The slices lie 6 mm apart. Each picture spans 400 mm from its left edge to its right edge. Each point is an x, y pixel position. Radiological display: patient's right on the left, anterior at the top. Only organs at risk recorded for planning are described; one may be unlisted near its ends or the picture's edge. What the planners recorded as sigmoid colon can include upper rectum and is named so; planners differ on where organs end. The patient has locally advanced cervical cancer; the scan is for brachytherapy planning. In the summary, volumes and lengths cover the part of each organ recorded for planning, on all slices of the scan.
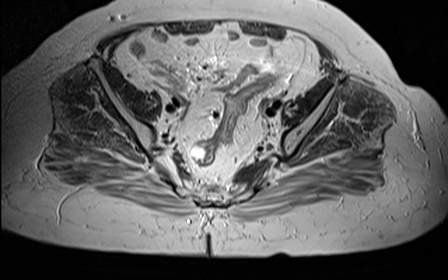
Pelvic MRI: 16 axial T2-weighted images, ordered from superior to inferior.
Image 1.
The slice passes about 5 cm above the center of the femoral heads. Points: upper rectum/sigmoid (237, 104). The upper rectum/sigmoid is seen across the midline.
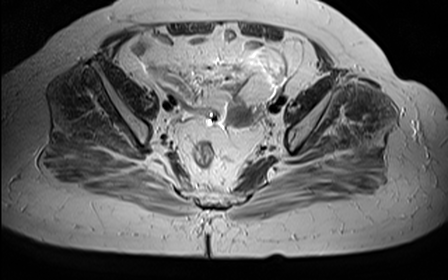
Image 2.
This image is taken about 4 cm above the center of the femoral heads. Points: rectum (203, 151).
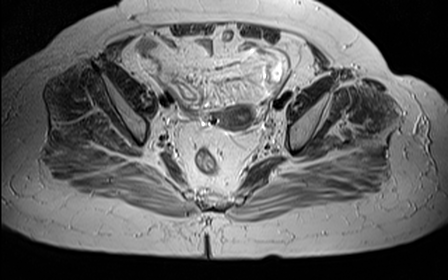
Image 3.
Level: about 3.5 cm cranial to the center of the femoral heads. Points: rectum (205, 161).
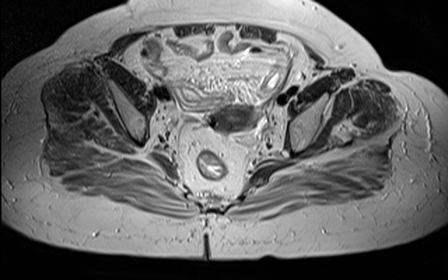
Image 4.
This image is taken about 3 cm above the center of the femoral heads. Points: rectum (210, 165).
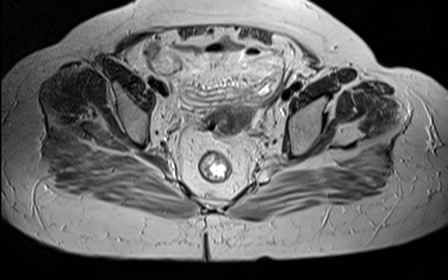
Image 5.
Level: about 2.5 cm above the center of the femoral heads. Points: rectum (213, 167).
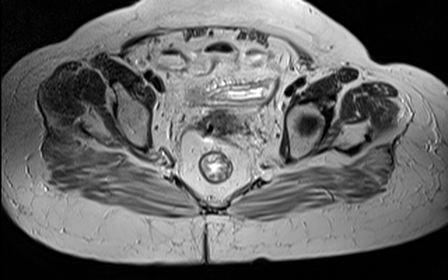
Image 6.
The slice passes about 2 cm cranial to the center of the femoral heads. Points: rectum (216, 168).
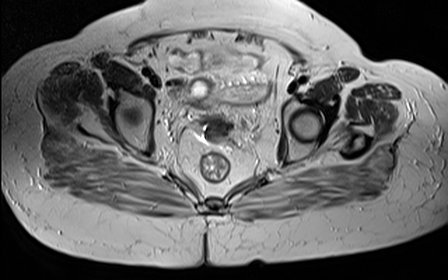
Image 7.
Level: about 1 cm above the center of the femoral heads. Points: bladder (189, 91), rectum (214, 167), left femoral head (307, 125). A gap of 47 mm separates the bladder from the rectum on this image.
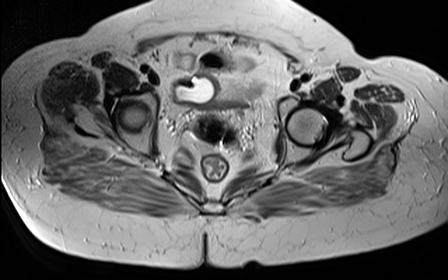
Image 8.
The slice passes about 0.5 cm above the center of the femoral heads. Points: bladder (203, 86), rectum (214, 168), right femoral head (133, 116), left femoral head (305, 125). A gap of 46 mm separates the bladder from the rectum on this image.
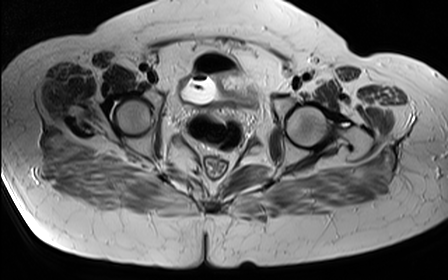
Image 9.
This image is taken near the center of the femoral heads. Points: bladder (216, 76), rectum (214, 168), right femoral head (133, 116), left femoral head (305, 128).
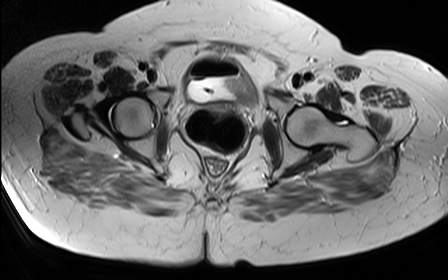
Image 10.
Level: about 0.5 cm caudal to the center of the femoral heads. Points: bladder (214, 77), rectum (216, 167), right femoral head (133, 118).
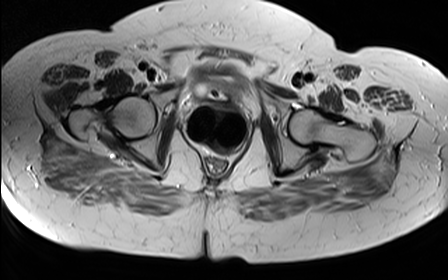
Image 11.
This image is taken about 1 cm caudal to the center of the femoral heads. Points: bladder (220, 74), rectum (216, 167). The rectum measures 21 x 16 mm (width x depth). The bladder and the rectum lie 53 mm apart at their closest.
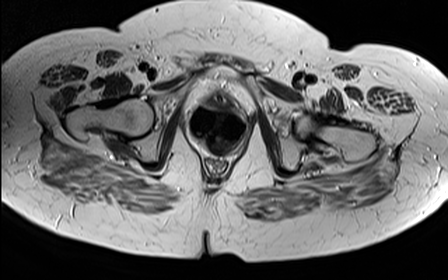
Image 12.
This image is taken about 2 cm caudal to the center of the femoral heads. Points: rectum (216, 167).
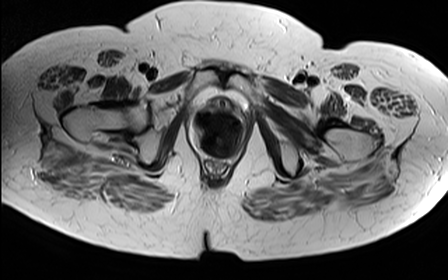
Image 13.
Level: about 2.5 cm caudal to the center of the femoral heads. Points: rectum (214, 168).
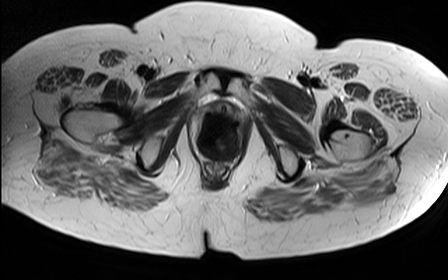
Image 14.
This image is taken about 3 cm below the center of the femoral heads. Points: rectum (216, 171). The rectum measures 18 x 14 mm (width x depth).
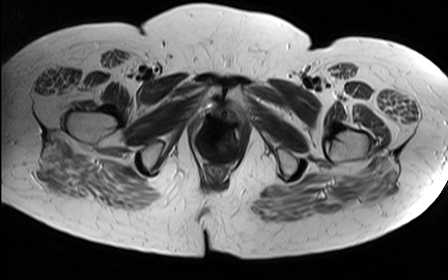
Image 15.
This image is taken about 3.5 cm caudal to the center of the femoral heads. Points: rectum (214, 172).
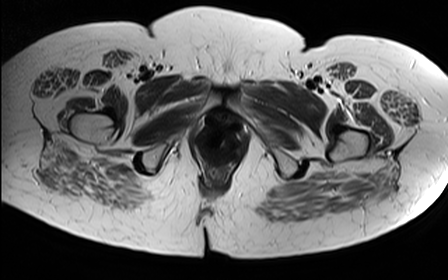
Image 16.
This image is taken about 4 cm below the center of the femoral heads. Points: rectum (216, 175).
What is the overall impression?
- Bladder, as recorded: about 51 mL, 3.0 cm tall.
- The recorded part of the rectum is 8.7 cm tall, about 30 mL.
- The recorded part of the upper rectum/sigmoid is 0.9 cm tall, about 14 mL.
- The rectum is deepest on image 5 (30 mm front to back).
- The femoral heads are widest near image 9.